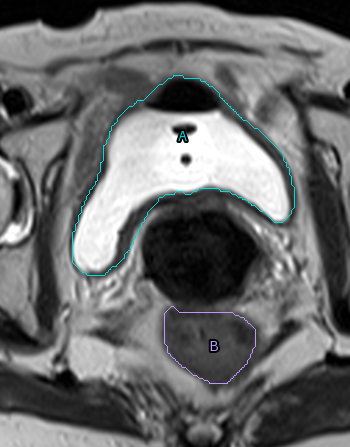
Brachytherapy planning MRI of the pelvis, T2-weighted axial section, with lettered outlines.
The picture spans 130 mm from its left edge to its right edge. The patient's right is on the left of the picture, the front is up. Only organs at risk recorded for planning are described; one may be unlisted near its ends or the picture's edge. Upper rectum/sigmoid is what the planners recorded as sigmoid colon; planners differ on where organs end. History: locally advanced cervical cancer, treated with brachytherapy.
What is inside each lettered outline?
A: urinary bladder
B: rectum
The urinary bladder and the rectum lie 26 mm apart at their closest.